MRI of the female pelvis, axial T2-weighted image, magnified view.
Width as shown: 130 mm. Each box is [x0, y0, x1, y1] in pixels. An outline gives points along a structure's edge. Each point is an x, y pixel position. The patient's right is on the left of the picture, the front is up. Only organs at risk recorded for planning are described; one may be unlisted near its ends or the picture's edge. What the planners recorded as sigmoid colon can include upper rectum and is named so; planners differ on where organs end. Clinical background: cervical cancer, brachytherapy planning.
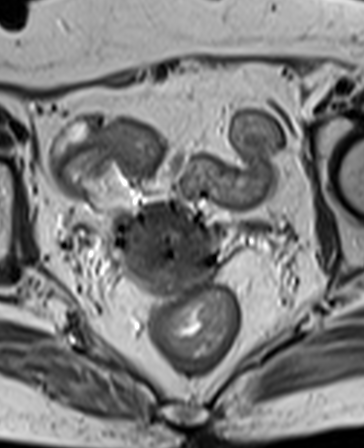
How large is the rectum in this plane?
The rectum is 3.2 x 3.2 cm in width and depth here.
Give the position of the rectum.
Box [150, 287, 239, 375].
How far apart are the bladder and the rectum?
A gap of 52 mm separates the urinary bladder from the rectum on this image.
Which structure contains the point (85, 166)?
Urinary bladder.
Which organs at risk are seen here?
This slice includes the urinary bladder and the rectum.